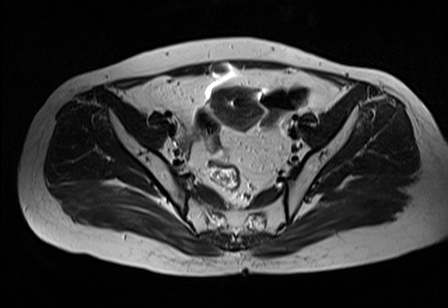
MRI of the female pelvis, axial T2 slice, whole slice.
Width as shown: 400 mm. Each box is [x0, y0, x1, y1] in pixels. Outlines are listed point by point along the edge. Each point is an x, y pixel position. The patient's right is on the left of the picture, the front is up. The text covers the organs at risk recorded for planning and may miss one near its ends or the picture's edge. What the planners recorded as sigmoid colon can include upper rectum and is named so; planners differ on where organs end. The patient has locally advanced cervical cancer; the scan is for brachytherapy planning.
Level: about 5 cm cranial to the center of the femoral heads.
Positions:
- Upper rectum/sigmoid colon: outline 200,108 206,108 219,123 223,142 223,161 240,170 240,181 234,188 226,188 217,184 207,170 207,143 196,129 196,112